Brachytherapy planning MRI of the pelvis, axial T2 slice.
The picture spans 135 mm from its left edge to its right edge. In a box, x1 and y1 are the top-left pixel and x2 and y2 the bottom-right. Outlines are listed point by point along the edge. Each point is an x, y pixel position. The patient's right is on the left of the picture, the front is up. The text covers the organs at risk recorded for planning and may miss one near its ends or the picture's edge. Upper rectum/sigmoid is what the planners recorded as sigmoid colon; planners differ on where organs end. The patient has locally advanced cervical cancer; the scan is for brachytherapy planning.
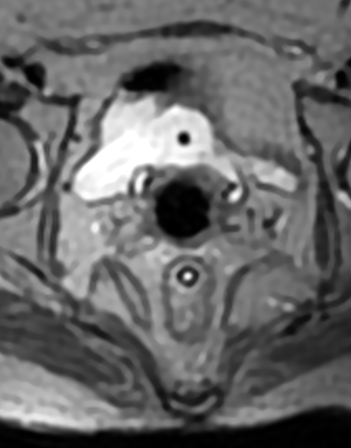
Organs at risk on this image: the urinary bladder and the rectum. The rectum measures 19 x 32 mm (width x depth).
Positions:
- Urinary bladder: outline 168,59 186,59 211,80 232,143 249,151 297,155 303,184 295,195 274,195 253,184 247,197 232,199 209,168 153,172 138,195 113,203 80,203 69,195 67,178 90,149 92,122 120,80
- Rectum: outline 178,257 201,257 211,270 211,287 207,293 209,320 205,330 195,339 184,339 172,333 163,314 163,276 168,266